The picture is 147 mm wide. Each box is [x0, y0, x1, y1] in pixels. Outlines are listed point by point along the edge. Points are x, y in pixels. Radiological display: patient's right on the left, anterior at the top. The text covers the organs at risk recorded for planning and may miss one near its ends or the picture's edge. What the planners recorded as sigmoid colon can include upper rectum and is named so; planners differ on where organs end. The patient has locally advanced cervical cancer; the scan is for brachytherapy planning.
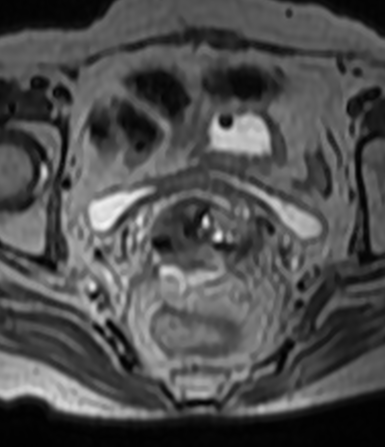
MRI of the female pelvis, axial T2 slice.
Organs at risk on this slice: the bladder and the rectum. The bladder appears as two separate parts on this slice.
Bladder (part 1): outline 172,168 221,170 264,184 319,213 325,221 325,227 319,235 307,237 292,231 278,217 237,196 209,188 164,194 107,231 98,231 90,225 88,203 92,194 103,194 117,184.
The bladder (part 2) is seen at outline 239,100 268,113 286,139 282,156 256,166 213,166 192,156 190,145 207,121.
The rectum occupies outline 164,305 237,325 241,331 237,347 223,358 198,358 164,349 154,337 154,315.